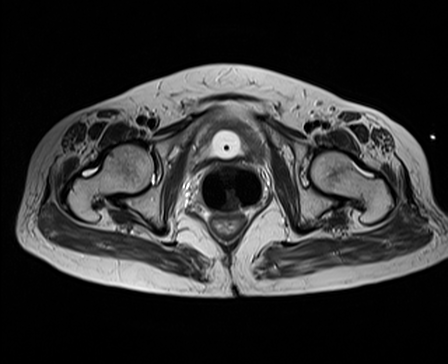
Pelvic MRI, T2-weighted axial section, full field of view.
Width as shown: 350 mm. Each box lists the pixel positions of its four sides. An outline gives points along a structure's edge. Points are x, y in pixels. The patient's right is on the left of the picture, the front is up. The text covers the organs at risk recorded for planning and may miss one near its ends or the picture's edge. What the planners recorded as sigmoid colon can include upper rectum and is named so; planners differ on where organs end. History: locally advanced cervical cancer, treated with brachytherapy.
Level: about 1 cm caudal to the center of the femoral heads. Organs at risk on this slice: the urinary bladder and the rectum. The urinary bladder is 60 x 40 mm in width and depth on this image. The rectum is 27 x 19 mm in width and depth here. A gap of 40 mm separates the urinary bladder from the rectum on this image.
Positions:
- Urinary bladder: box left=188, top=119, right=264, bottom=170
- Rectum: box left=211, top=216, right=245, bottom=238